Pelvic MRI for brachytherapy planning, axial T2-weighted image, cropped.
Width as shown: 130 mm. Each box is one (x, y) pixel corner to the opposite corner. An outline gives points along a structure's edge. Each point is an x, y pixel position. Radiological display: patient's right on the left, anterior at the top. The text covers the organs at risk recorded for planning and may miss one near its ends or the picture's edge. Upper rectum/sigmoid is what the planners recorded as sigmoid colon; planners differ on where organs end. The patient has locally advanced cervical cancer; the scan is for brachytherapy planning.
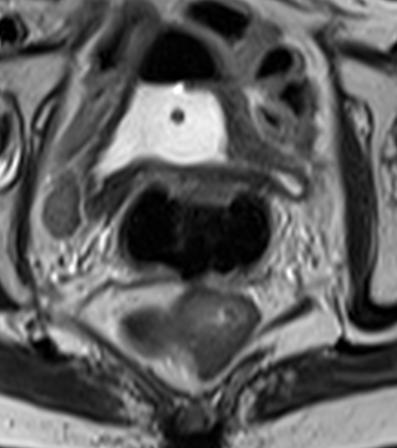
The urinary bladder is 72 x 61 mm in width and depth on this image. The rectum measures 44 x 31 mm (width x depth). A gap of 33 mm separates the urinary bladder from the rectum on this image.
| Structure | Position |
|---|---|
| urinary bladder | outline 165,28 195,35 225,58 245,92 252,128 306,168 299,192 232,168 155,162 142,165 102,212 88,209 92,155 138,75 145,45 |
| rectum | outline 189,289 252,299 252,329 209,379 195,379 152,349 135,349 122,332 125,312 179,302 |